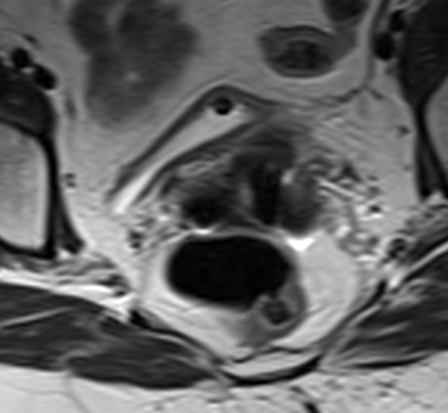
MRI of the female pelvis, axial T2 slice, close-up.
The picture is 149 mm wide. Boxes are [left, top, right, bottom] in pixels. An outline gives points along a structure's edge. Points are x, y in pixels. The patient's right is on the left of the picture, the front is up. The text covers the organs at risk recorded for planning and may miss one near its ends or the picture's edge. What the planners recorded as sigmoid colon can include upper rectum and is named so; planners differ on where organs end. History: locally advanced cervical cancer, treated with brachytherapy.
Organs at risk on this slice: the urinary bladder and the rectum. The rectum measures 5.2 x 4.0 cm (width x depth).
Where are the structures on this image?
The urinary bladder occupies outline 215,88 243,88 259,97 274,100 277,110 265,122 231,131 218,141 175,159 144,190 135,206 122,212 110,209 107,200 119,187 122,169 156,141 178,116.
Rectum: box [152, 233, 306, 353].